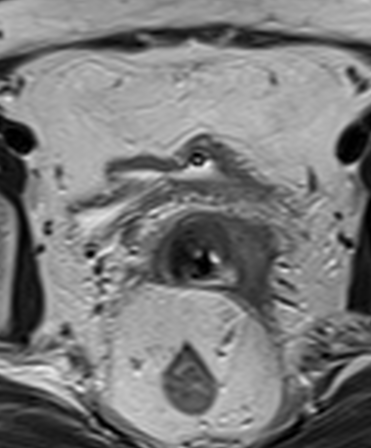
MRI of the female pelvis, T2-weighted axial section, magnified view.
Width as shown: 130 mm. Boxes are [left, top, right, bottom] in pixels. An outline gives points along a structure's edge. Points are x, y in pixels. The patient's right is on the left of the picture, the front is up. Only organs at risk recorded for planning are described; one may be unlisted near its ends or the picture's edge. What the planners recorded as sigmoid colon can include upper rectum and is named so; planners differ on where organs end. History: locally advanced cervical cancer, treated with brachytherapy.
The urinary bladder is 72 x 39 mm in width and depth on this image. The rectum is 19 x 24 mm in width and depth here.
On this image:
- Urinary bladder: outline 198,135 223,145 257,185 270,185 276,195 270,201 160,204 92,245 79,239 73,217 85,198 114,192 104,173 110,164 176,157
- Rectum: box [162, 344, 215, 411]